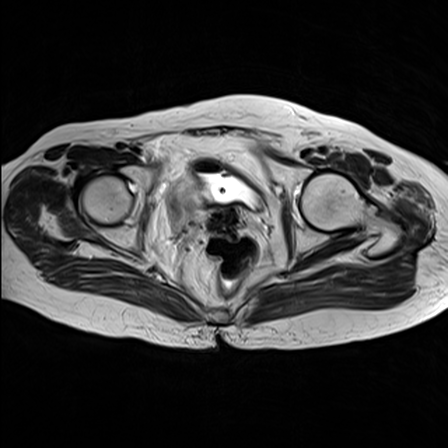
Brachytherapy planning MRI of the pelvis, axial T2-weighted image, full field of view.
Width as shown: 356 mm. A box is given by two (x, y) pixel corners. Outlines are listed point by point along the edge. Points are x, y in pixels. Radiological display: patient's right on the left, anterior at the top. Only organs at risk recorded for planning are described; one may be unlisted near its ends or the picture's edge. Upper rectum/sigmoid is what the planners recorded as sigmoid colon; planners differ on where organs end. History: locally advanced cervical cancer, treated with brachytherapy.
Level: about 0.5 cm caudal to the center of the femoral heads. Organs at risk on this slice: the bladder, the rectum and the right femoral head. The bladder is 6.2 x 4.3 cm in width and depth on this image. The rectum is 4.2 x 5.1 cm in width and depth here.
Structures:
- Bladder: outline (198, 157) (219, 158) (238, 171) (262, 193) (265, 207) (254, 210) (237, 200) (223, 205) (200, 203) (198, 189) (188, 172) (188, 165)
- Rectum: outline (214, 234) (234, 240) (244, 234) (256, 245) (254, 265) (244, 282) (228, 297) (220, 293) (220, 261) (209, 259) (205, 255) (206, 242)
- Right femoral head: outline (97, 177) (115, 177) (121, 179) (123, 182) (125, 191) (130, 198) (129, 212) (123, 217) (108, 224) (93, 220) (87, 214) (84, 206) (84, 196) (87, 189)